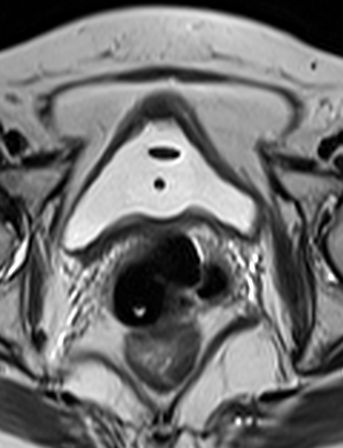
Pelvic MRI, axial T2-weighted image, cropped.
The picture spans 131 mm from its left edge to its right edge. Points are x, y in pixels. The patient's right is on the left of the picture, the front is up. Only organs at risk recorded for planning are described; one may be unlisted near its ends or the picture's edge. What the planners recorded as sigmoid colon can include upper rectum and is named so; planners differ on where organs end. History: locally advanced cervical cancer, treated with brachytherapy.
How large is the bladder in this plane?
The urinary bladder is 79 x 62 mm in width and depth on this image.
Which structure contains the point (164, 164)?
Urinary bladder.
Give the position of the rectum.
(161, 359).
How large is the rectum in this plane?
The rectum measures 27 x 26 mm (width x depth).
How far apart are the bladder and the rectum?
The urinary bladder and the rectum lie 36 mm apart at their closest.